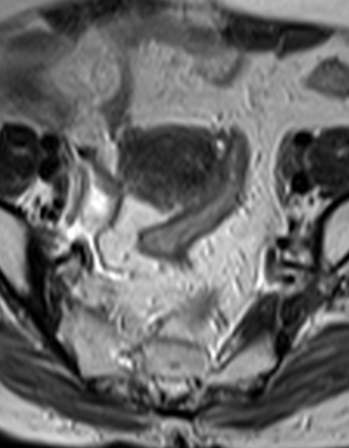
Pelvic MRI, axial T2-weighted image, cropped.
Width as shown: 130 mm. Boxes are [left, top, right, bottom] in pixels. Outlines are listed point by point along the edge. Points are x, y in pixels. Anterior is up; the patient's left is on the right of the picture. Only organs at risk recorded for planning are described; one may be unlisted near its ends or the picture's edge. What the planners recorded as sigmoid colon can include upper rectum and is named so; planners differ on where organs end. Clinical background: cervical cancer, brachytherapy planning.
Organs at risk on this image: the upper rectum/sigmoid. The upper rectum/sigmoid is seen across the midline.
The upper rectum/sigmoid lies at outline 234,131 249,144 246,187 240,203 187,256 166,259 147,253 138,243 138,234 147,225 203,200 218,184 228,138.